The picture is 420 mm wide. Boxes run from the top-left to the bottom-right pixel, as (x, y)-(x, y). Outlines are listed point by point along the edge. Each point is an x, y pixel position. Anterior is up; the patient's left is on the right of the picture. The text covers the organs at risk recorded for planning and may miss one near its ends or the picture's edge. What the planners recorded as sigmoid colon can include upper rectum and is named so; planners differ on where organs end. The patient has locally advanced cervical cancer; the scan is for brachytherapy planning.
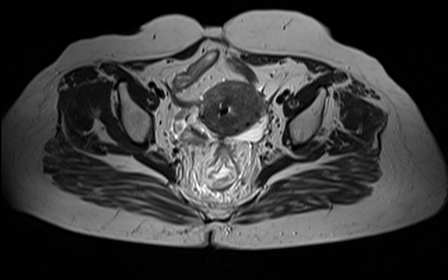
Brachytherapy planning MRI of the pelvis, axial T2 slice, whole slice.
Level: about 3 cm above the center of the femoral heads. The urinary bladder measures 2.9 x 2.5 cm (width x depth). This slice cuts the upper rectum/sigmoid colon in two places.
Urinary bladder: outline (230, 56) (233, 56) (242, 65) (248, 67) (256, 77) (252, 81) (249, 81) (244, 77) (227, 60).
Upper rectum/sigmoid colon (part 1): outline (186, 126) (193, 126) (200, 133) (206, 135) (207, 139) (200, 144) (192, 144) (186, 140) (182, 140) (181, 132).
The upper rectum/sigmoid colon (part 2) lies at outline (219, 146) (228, 147) (231, 158) (237, 167) (237, 177) (227, 189) (210, 191) (205, 184) (205, 171) (214, 160).